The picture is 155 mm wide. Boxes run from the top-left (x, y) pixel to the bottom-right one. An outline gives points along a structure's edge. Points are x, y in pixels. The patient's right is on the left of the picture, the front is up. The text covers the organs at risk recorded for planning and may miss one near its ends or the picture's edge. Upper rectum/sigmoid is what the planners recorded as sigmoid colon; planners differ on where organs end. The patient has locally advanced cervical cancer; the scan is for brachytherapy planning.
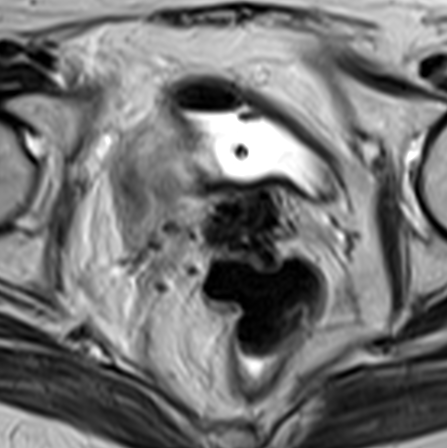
MRI of the female pelvis, axial T2-weighted image, close-up.
This slice includes the bladder and the rectum.
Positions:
- Bladder: box (161, 74) to (340, 199)
- Rectum: box (200, 251) to (321, 398)